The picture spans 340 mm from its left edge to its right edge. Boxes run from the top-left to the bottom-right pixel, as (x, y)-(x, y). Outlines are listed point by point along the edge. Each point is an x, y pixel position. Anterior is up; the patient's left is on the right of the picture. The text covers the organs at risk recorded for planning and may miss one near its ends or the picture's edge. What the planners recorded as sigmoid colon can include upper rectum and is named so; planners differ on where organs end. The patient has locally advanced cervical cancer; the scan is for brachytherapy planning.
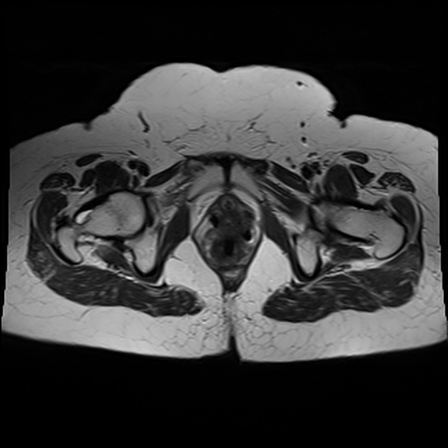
Pelvic MRI, T2-weighted axial section.
This image is taken about 1.5 cm caudal to the center of the femoral heads. The rectum measures 21 x 16 mm (width x depth).
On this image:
- Rectum: outline (238, 266) (242, 266) (245, 270) (233, 286) (227, 286) (219, 275) (219, 272) (221, 269)